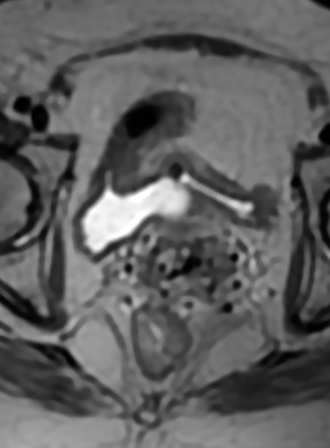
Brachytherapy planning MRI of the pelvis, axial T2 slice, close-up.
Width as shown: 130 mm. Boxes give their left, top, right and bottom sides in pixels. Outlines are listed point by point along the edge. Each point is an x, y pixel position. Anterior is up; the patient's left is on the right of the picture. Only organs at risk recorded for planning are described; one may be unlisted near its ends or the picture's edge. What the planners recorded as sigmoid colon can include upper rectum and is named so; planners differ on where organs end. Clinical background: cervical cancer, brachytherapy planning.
The urinary bladder is 8.1 x 6.5 cm in width and depth on this image.
The urinary bladder is seen at outline (159, 91) (189, 95) (193, 117) (136, 172) (151, 172) (172, 153) (189, 153) (246, 189) (272, 189) (276, 212) (261, 227) (246, 227) (214, 212) (155, 214) (110, 250) (89, 253) (74, 240) (72, 216) (91, 193) (95, 168) (117, 119).
The rectum is seen at outline (144, 304) (168, 308) (189, 329) (184, 361) (161, 378) (146, 376) (136, 359) (136, 312).